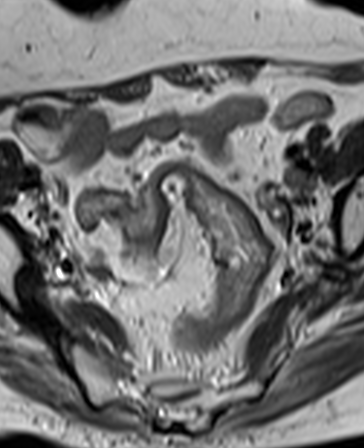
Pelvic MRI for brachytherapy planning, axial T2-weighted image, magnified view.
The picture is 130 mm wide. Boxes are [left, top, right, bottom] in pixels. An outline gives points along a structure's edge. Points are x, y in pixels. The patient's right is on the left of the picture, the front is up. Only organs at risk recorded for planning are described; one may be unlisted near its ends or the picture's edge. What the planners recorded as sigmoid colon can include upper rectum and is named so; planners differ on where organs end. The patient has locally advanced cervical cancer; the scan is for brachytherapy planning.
Organs at risk on this image: the upper rectum/sigmoid colon. The upper rectum/sigmoid colon is seen to the patient's left of the midline.
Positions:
- Upper rectum/sigmoid colon: outline 189,163 241,201 273,244 273,264 250,313 201,354 186,354 177,345 177,325 215,305 212,253 186,201 183,169